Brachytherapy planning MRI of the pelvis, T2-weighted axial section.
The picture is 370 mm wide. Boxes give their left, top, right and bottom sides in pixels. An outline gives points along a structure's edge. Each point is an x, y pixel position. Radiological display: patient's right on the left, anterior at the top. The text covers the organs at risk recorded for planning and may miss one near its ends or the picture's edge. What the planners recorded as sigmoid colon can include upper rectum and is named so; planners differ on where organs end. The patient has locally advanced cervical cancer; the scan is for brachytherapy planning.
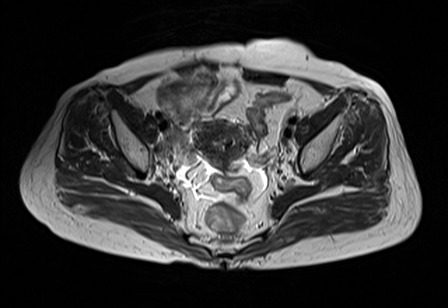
Level: about 4 cm cranial to the center of the femoral heads. The rectum is 34 x 27 mm in width and depth here. The upper rectum/sigmoid is seen across the midline.
[{"name": "rectum", "at": "box left=204, top=202, right=244, bottom=233"}, {"name": "upper rectum/sigmoid", "at": "box left=210, top=175, right=251, bottom=196"}]